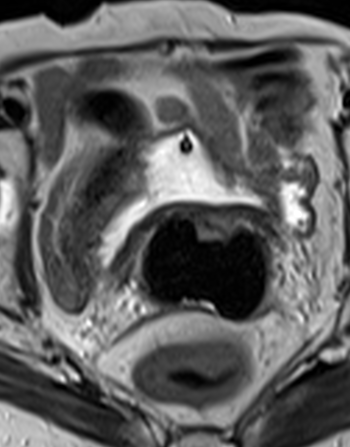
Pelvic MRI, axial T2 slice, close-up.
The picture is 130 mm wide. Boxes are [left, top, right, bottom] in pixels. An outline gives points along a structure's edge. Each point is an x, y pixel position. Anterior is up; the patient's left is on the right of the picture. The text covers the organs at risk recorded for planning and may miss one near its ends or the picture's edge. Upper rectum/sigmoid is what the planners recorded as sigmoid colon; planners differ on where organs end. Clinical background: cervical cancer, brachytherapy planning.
Organs at risk on this slice: the bladder and the rectum. The bladder measures 69 x 54 mm (width x depth). The rectum is 44 x 26 mm in width and depth here.
The bladder occupies outline 176,123 185,123 226,165 240,165 263,182 279,207 277,215 243,201 160,204 126,249 101,265 96,240 135,174 137,146.
The rectum occupies outline 165,341 240,341 251,352 249,377 232,396 207,407 160,405 135,385 135,374 140,357.